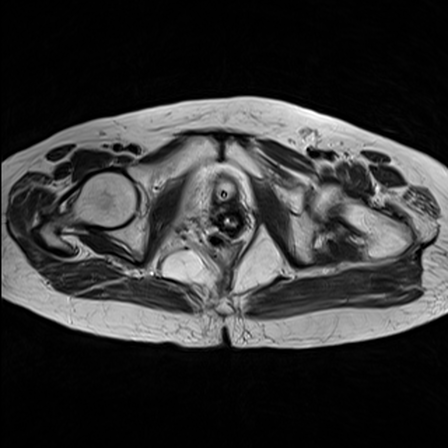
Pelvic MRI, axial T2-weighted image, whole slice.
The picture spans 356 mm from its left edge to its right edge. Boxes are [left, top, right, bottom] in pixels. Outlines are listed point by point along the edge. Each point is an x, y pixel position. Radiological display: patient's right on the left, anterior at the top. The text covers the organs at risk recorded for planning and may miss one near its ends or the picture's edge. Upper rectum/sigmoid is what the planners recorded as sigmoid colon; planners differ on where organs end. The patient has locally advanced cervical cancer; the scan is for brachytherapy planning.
This image is taken about 2 cm below the center of the femoral heads. Organs at risk on this slice: the urinary bladder and the rectum. The urinary bladder is 2.0 x 2.7 cm in width and depth on this image. The rectum is 2.9 x 4.5 cm in width and depth here.
On this image:
- Urinary bladder: outline 220,172 226,172 235,182 237,195 228,202 216,205 213,202 213,192 217,175
- Rectum: outline 212,234 217,234 233,244 237,241 242,244 233,265 230,284 226,289 221,289 217,284 220,268 217,261 207,251 207,240